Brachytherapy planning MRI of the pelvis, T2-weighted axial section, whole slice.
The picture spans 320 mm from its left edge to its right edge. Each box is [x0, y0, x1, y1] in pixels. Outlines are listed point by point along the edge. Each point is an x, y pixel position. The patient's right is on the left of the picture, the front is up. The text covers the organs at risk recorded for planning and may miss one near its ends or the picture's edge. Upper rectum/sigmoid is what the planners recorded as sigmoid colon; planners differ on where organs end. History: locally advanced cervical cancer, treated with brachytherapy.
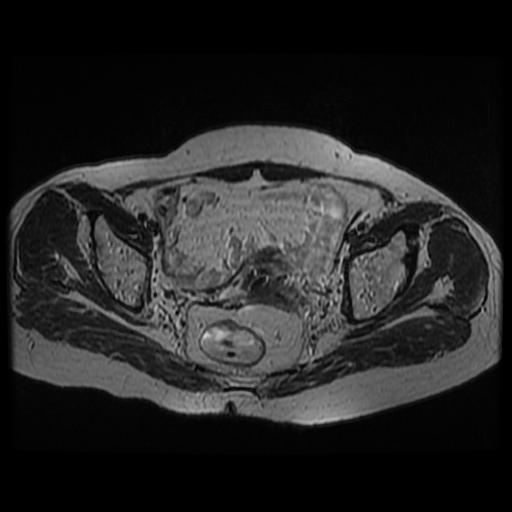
This image is taken about 2.5 cm above the center of the femoral heads. This slice includes the rectum. The rectum is 40 x 29 mm in width and depth here.
On this image:
- Rectum: outline 225,320 251,329 263,339 263,355 258,361 250,365 229,364 210,357 202,350 203,331